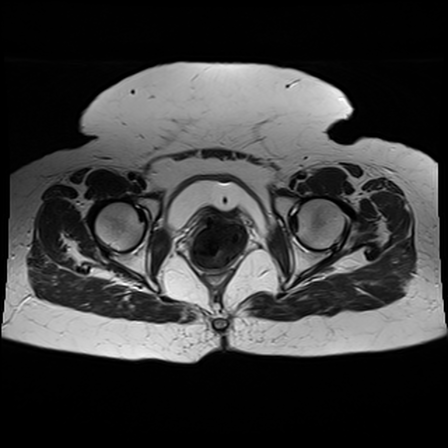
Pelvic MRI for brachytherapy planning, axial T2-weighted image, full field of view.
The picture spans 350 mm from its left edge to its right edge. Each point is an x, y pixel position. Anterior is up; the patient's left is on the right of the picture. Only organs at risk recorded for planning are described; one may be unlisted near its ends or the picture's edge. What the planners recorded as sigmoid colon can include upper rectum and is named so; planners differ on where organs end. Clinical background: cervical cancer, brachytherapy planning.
The slice passes near the widest part of the femoral heads. The urinary bladder is 82 x 51 mm in width and depth on this image. The rectum measures 23 x 13 mm (width x depth). A gap of 36 mm separates the urinary bladder from the rectum on this image. In this plane the right femoral head is 41 mm across and the left 42 mm.
Positions:
- Urinary bladder: (227, 192)
- Rectum: (214, 280)
- Right femoral head: (118, 226)
- Left femoral head: (321, 223)